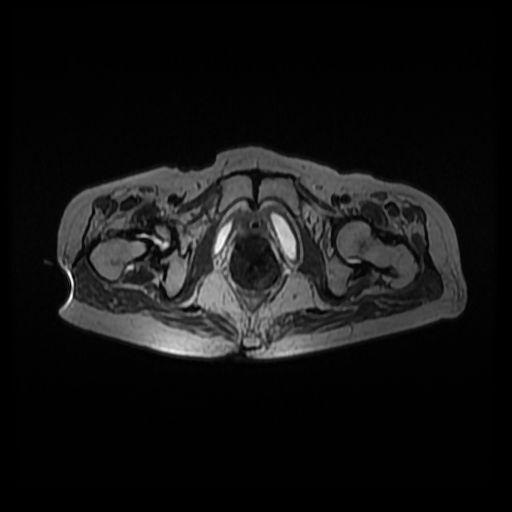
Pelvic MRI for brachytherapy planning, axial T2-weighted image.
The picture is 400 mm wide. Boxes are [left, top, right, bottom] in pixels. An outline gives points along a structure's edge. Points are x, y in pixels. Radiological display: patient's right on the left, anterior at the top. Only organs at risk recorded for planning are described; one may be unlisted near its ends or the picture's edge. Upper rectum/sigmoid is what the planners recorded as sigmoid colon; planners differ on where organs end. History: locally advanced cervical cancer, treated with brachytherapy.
This image is taken about 1.5 cm below the center of the femoral heads. Organs at risk on this slice: the urinary bladder. This slice cuts the urinary bladder in two places.
The urinary bladder (part 1) lies at outline 230,217 233,218 234,223 227,234 222,247 221,253 217,254 214,251 214,245 216,240 216,236 218,232 224,226 228,218.
The urinary bladder (part 2) occupies outline 272,211 280,213 285,218 294,235 296,253 292,260 288,259 278,246 277,233 269,217.